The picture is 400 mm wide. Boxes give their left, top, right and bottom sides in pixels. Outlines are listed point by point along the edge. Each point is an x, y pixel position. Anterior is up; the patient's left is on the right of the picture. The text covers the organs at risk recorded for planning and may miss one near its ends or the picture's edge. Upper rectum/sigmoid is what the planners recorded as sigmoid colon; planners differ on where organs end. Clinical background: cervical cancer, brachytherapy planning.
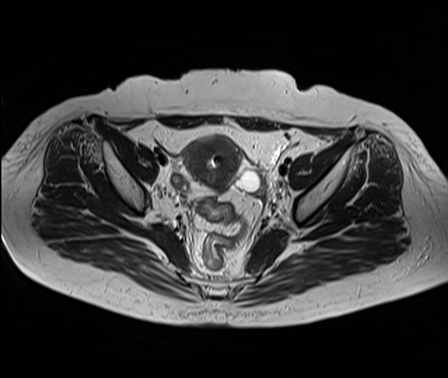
Brachytherapy planning MRI of the pelvis, T2-weighted axial section, full field of view.
The slice passes about 5 cm cranial to the center of the femoral heads. Organs at risk on this image: the upper rectum/sigmoid. The upper rectum/sigmoid lies across the midline.
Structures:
- Upper rectum/sigmoid: box left=196, top=196, right=247, bottom=271